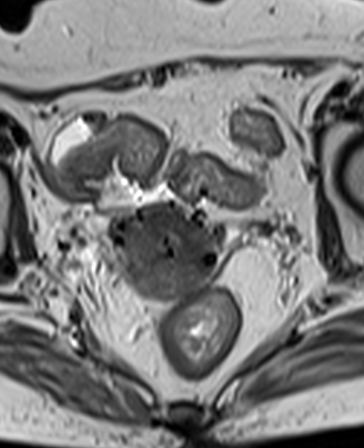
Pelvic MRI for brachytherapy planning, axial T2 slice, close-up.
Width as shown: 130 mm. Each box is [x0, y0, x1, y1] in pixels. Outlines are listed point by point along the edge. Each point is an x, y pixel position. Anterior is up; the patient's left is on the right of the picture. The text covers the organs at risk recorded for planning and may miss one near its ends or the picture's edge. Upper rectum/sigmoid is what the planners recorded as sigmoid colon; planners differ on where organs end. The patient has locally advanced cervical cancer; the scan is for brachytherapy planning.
Organs at risk on this slice: the rectum. The rectum is 27 x 33 mm in width and depth here.
The rectum lies at box [165, 287, 239, 378].